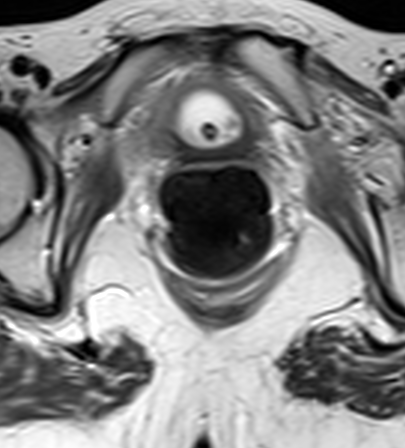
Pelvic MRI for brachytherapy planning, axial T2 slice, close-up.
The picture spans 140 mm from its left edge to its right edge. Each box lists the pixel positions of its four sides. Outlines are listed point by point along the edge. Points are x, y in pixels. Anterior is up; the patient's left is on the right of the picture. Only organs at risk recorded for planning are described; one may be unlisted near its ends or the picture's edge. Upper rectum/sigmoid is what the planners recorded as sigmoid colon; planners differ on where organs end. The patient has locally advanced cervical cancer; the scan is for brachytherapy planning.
Organs at risk on this slice: the bladder and the rectum.
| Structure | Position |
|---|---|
| bladder | outline (201, 79) (225, 82) (249, 108) (255, 120) (249, 144) (225, 156) (165, 156) (153, 150) (147, 123) (159, 96) |
| rectum | outline (273, 255) (278, 255) (284, 261) (278, 278) (234, 320) (201, 320) (171, 296) (168, 284) (174, 278) (204, 287) (228, 287) (237, 284) |